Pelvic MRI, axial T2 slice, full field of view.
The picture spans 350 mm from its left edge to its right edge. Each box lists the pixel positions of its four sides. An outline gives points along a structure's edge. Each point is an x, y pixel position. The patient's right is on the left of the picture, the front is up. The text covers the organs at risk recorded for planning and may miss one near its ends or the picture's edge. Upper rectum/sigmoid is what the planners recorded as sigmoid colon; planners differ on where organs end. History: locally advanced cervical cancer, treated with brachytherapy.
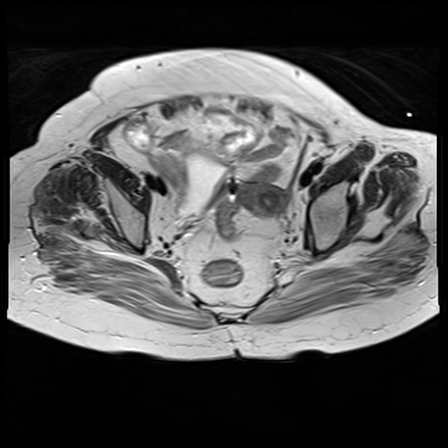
Level: about 2.5 cm above the center of the femoral heads. This slice includes the urinary bladder, the rectum and the upper rectum/sigmoid. The rectum is 33 x 22 mm in width and depth here. The upper rectum/sigmoid comes within 9 mm of the urinary bladder.
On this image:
- Urinary bladder: outline (189, 150) (220, 161) (224, 165) (224, 170) (200, 209) (191, 216) (179, 219) (177, 216) (177, 206) (185, 188) (184, 157)
- Rectum: outline (213, 261) (231, 261) (233, 262) (238, 262) (242, 273) (242, 280) (238, 284) (230, 287) (226, 286) (216, 286) (214, 284) (206, 284) (203, 283) (202, 280) (202, 268) (203, 265)
- Upper rectum/sigmoid: outline (272, 163) (276, 164) (277, 167) (276, 172) (247, 195) (228, 220) (227, 234) (224, 235) (220, 234) (219, 231) (219, 205) (221, 199) (227, 193) (241, 185) (251, 175)